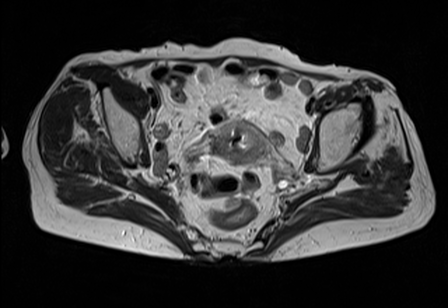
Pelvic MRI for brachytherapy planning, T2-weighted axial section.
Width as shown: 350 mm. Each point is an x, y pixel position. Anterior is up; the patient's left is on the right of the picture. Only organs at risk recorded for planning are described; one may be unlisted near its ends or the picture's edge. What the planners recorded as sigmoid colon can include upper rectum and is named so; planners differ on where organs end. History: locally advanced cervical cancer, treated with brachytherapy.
This image is taken about 3 cm above the center of the femoral heads. This slice includes the upper rectum/sigmoid colon. The upper rectum/sigmoid colon lies across the midline.
[{"name": "upper rectum/sigmoid colon", "at": "(247, 186)"}]